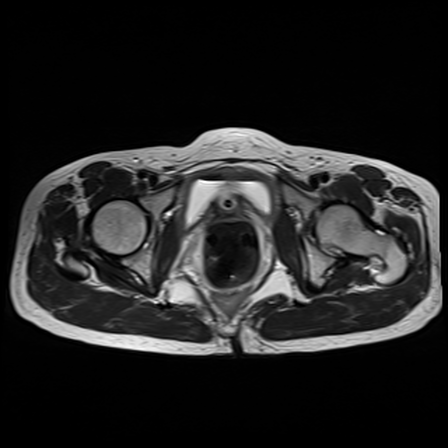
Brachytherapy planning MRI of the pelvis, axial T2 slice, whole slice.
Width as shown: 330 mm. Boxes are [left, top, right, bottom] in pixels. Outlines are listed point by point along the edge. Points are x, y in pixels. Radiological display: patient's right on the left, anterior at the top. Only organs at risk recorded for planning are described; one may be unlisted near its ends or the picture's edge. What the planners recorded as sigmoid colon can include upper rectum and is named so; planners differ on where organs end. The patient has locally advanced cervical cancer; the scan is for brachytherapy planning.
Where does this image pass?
The slice passes about 1 cm below the center of the femoral heads.
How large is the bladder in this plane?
The urinary bladder is 6.7 x 4.4 cm in width and depth on this image.
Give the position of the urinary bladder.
Box [183, 171, 273, 230].
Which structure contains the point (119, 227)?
Right femoral head.
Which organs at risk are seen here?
This slice includes the urinary bladder, the rectum and the right femoral head.
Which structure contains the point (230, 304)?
Rectum.